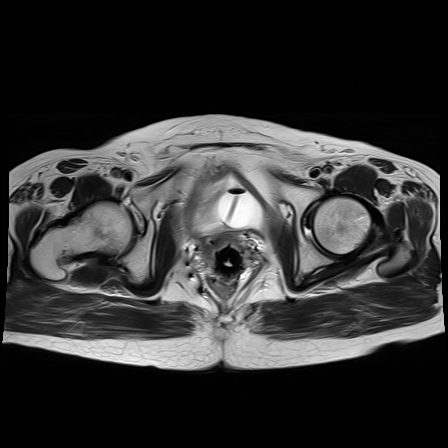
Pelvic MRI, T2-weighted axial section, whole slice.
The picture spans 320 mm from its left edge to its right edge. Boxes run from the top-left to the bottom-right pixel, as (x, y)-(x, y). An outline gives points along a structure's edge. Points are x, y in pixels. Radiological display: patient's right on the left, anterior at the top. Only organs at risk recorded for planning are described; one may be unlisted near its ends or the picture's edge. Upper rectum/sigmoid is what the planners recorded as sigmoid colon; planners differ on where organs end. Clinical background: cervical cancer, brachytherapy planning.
The slice passes about 1.5 cm below the center of the femoral heads. The urinary bladder is 59 x 51 mm in width and depth on this image. A gap of 29 mm separates the urinary bladder from the rectum on this image.
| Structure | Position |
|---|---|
| urinary bladder | outline (219, 165) (237, 170) (263, 198) (266, 206) (264, 234) (239, 229) (198, 236) (188, 229) (185, 216) (193, 190) (203, 174) |
| rectum | outline (210, 277) (225, 285) (228, 285) (234, 281) (236, 282) (237, 286) (229, 297) (223, 298) (210, 288) (207, 282) (208, 278) |
| left femoral head | outline (333, 197) (354, 200) (360, 203) (372, 216) (372, 227) (369, 233) (355, 249) (349, 252) (336, 252) (327, 249) (315, 232) (314, 218) (316, 212) |